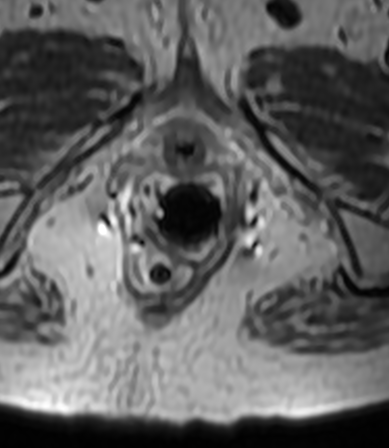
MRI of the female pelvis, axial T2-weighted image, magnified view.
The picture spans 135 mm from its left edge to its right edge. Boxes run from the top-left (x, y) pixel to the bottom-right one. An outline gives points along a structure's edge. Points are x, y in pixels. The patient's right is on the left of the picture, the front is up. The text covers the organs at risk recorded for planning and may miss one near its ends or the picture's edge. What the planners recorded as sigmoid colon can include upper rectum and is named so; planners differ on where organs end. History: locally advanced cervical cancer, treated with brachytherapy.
Organs at risk on this slice: the rectum. The rectum measures 2.5 x 3.0 cm (width x depth).
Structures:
- Rectum: outline 127,213 161,248 190,265 190,288 165,296 142,296 130,288 121,238 121,219